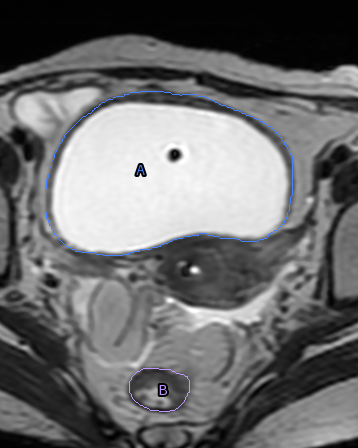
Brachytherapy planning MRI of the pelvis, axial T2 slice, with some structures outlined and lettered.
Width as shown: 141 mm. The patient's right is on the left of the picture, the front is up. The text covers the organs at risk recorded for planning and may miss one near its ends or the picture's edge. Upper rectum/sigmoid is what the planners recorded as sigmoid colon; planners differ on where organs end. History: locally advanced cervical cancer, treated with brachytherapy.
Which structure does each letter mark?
A: urinary bladder
B: rectum
The urinary bladder is 98 x 65 mm in width and depth on this image.